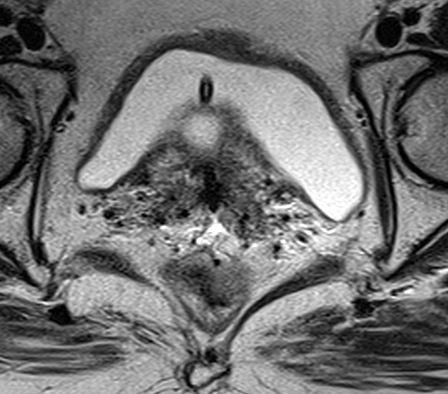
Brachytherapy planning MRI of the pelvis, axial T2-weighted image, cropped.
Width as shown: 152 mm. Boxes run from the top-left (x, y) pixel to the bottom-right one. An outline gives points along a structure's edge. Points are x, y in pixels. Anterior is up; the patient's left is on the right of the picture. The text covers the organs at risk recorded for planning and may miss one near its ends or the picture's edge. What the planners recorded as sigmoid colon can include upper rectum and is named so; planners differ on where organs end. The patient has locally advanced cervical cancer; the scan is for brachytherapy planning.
The bladder is 10.0 x 6.6 cm in width and depth on this image. The rectum measures 2.8 x 2.6 cm (width x depth). The bladder and the rectum lie 30 mm apart at their closest.
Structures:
- Bladder: outline 210,30 236,32 262,50 295,57 326,87 367,155 368,188 343,219 324,218 236,135 206,153 170,135 118,192 78,186 76,168 131,61 166,37
- Rectum: outline 203,251 240,265 243,273 243,291 238,302 214,324 197,321 164,278 164,269 170,262